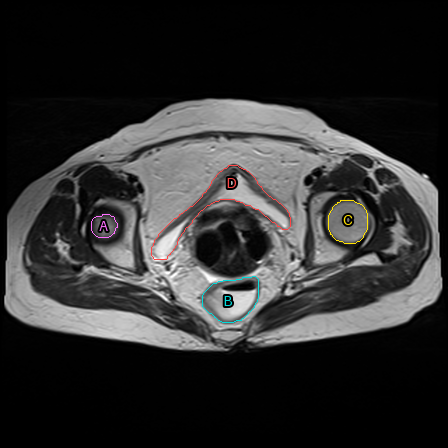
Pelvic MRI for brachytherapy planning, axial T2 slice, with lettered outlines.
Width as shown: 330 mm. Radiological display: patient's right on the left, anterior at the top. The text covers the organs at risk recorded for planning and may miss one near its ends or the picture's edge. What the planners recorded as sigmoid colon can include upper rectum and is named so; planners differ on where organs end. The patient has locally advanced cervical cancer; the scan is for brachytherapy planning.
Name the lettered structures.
A: right femoral head
B: rectum
C: left femoral head
D: urinary bladder
The slice passes about 1 cm above the center of the femoral heads. The urinary bladder measures 103 x 70 mm (width x depth).